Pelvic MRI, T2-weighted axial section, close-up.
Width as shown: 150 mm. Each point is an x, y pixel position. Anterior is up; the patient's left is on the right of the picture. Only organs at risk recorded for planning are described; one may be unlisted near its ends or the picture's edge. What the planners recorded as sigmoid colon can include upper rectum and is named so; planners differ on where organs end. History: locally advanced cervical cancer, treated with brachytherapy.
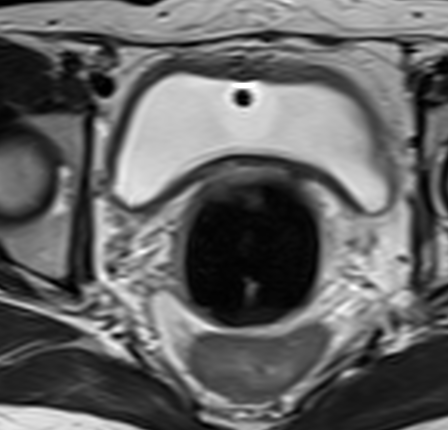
The bladder measures 9.7 x 5.3 cm (width x depth). The rectum measures 4.6 x 2.5 cm (width x depth). A gap of 41 mm separates the bladder from the rectum on this image.
Structures:
- Bladder: (183, 115)
- Rectum: (245, 366)